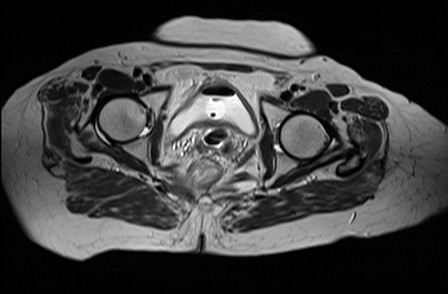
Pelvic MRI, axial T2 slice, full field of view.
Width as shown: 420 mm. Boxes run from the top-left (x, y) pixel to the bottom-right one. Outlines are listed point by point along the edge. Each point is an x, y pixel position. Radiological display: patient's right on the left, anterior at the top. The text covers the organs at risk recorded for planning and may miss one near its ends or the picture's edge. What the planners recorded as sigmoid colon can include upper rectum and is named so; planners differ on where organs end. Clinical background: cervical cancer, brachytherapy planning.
The slice passes near the center of the femoral heads. The bladder is 89 x 60 mm in width and depth on this image. The rectum is 29 x 26 mm in width and depth here. The bladder and the rectum lie 28 mm apart at their closest.
The bladder lies at outline 212,79 221,79 245,100 258,132 251,135 230,121 205,121 186,128 167,142 164,136 177,111.
The rectum is seen at box (189, 158) to (219, 185).
The right femoral head occupies box (101, 99) to (146, 140).
Left femoral head: box (283, 115) to (325, 156).